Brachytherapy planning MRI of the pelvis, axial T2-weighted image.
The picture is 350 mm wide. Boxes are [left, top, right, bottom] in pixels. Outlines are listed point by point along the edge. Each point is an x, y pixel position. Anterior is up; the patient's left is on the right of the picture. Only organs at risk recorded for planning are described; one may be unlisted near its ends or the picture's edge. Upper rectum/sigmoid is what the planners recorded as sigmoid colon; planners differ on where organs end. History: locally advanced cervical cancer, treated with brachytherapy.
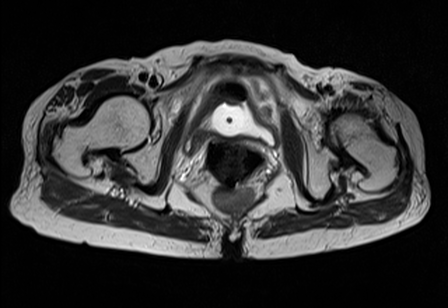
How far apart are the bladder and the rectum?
A gap of 30 mm separates the bladder from the rectum on this image.
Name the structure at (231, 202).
Rectum.
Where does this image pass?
Level: about 1.5 cm caudal to the center of the femoral heads.
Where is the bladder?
Outline 220,80 237,81 247,90 251,109 275,135 273,144 244,135 213,133 202,142 193,154 184,153 191,123 202,98 209,87.
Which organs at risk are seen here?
Organs at risk on this slice: the bladder and the rectum.